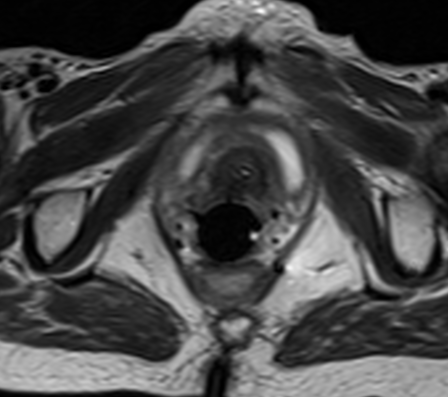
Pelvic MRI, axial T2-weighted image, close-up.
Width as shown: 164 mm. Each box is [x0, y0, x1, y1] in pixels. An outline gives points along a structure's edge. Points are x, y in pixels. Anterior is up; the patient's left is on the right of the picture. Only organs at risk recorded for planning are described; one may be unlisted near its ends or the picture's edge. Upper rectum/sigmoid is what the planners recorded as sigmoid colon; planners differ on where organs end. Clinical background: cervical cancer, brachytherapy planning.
The urinary bladder measures 4.9 x 2.9 cm (width x depth). The rectum is 2.6 x 1.6 cm in width and depth here.
The urinary bladder is seen at outline 225,117 268,117 286,128 302,157 302,191 286,191 276,159 257,136 223,138 194,167 188,181 175,181 173,167 181,151 207,125.
The rectum lies at outline 204,262 215,268 257,265 265,273 265,284 262,289 244,299 236,302 212,302 204,297 196,281 196,270.